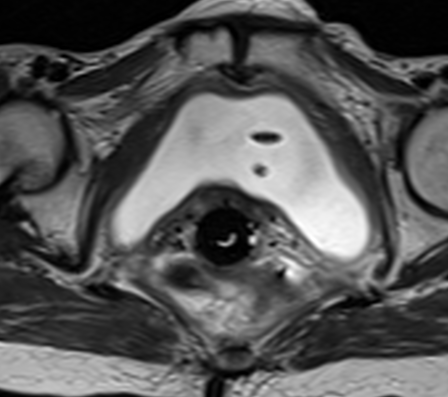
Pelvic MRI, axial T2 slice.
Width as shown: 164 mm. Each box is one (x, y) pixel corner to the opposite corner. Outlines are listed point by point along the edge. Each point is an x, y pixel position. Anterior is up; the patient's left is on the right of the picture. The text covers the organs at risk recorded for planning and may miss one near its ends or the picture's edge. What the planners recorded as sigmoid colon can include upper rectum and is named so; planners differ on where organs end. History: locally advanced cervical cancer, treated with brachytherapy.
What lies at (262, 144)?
Urinary bladder.
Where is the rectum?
Outline 178,262 191,262 199,270 212,273 262,273 292,289 297,302 286,315 255,331 220,336 196,326 170,292 167,273.
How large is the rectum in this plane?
The rectum is 48 x 28 mm in width and depth here.
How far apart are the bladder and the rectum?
The urinary bladder and the rectum lie 14 mm apart at their closest.
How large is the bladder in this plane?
The urinary bladder measures 96 x 63 mm (width x depth).